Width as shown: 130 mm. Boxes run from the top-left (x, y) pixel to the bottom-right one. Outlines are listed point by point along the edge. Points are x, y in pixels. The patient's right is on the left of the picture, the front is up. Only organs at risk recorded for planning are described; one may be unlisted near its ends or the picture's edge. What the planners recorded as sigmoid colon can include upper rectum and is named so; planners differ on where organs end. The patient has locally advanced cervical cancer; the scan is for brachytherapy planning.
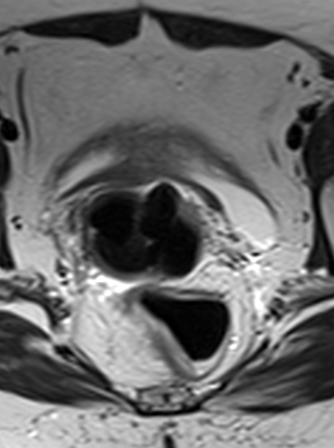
Brachytherapy planning MRI of the pelvis, T2-weighted axial section.
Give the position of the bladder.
Outline 116,127 198,139 245,175 276,212 279,243 268,251 251,251 189,181 170,175 147,181 122,175 80,184 54,198 60,170 88,141.
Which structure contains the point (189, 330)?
Rectum.
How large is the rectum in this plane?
The rectum is 4.6 x 3.5 cm in width and depth here.
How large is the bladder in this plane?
The bladder is 9.0 x 4.9 cm in width and depth on this image.
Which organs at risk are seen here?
Organs at risk on this image: the bladder and the rectum.